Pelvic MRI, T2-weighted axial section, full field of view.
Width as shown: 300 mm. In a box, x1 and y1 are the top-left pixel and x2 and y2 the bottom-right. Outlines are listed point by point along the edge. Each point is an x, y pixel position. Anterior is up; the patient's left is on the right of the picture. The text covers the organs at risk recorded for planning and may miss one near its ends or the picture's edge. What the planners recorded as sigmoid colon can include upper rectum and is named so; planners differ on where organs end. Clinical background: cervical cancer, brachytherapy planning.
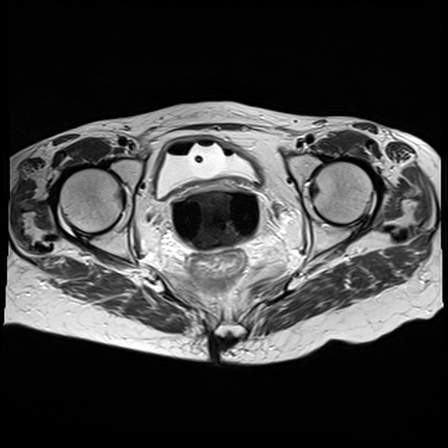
This image is taken about 0.5 cm cranial to the center of the femoral heads. This slice includes the urinary bladder, the rectum and both femoral heads. The urinary bladder measures 7.6 x 4.5 cm (width x depth).
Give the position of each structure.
Urinary bladder: outline 188,133 210,133 248,153 261,165 263,184 256,186 240,175 219,175 192,182 158,199 151,189 156,158 167,142.
The rectum lies at outline 228,249 242,249 248,255 248,265 227,293 219,297 210,296 200,287 185,262 192,254 217,254.
The right femoral head lies at outline 86,170 109,174 118,184 118,196 122,202 121,213 100,231 76,228 60,205 62,188 77,171.
The left femoral head is seen at outline 331,163 357,165 371,178 371,196 366,207 350,221 329,220 314,206 318,191 317,175.